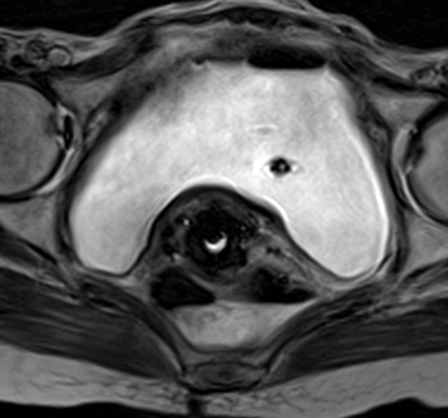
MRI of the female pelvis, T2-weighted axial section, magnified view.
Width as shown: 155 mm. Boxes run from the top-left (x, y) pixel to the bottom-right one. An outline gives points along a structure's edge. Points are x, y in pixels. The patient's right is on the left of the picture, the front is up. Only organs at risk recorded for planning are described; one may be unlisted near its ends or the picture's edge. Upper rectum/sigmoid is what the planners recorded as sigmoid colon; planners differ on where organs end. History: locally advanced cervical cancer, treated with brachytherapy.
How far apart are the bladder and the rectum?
A gap of 8 mm separates the urinary bladder from the rectum on this image.
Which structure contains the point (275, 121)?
Urinary bladder.
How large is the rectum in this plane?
The rectum measures 60 x 30 mm (width x depth).
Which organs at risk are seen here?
Organs at risk on this image: the urinary bladder and the rectum.
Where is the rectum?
Outline 164,266 216,287 237,287 263,268 275,268 313,287 320,306 249,351 204,348 150,294 150,280.